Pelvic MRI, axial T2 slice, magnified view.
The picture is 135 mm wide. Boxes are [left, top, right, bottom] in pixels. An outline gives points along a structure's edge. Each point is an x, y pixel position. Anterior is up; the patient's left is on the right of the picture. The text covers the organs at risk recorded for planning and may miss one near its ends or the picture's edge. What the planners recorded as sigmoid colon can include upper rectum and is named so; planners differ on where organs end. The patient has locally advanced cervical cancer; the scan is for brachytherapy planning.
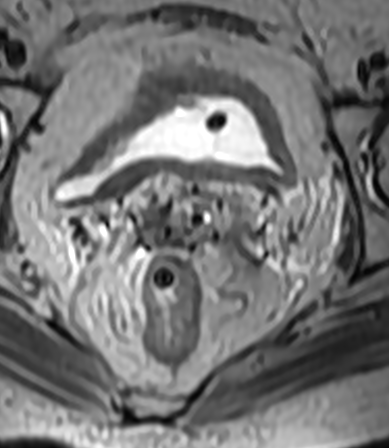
The urinary bladder is 86 x 52 mm in width and depth on this image. The rectum is 21 x 40 mm in width and depth here. A gap of 26 mm separates the urinary bladder from the rectum on this image.
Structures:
- Urinary bladder: box [50, 56, 297, 205]
- Rectum: box [139, 252, 199, 365]